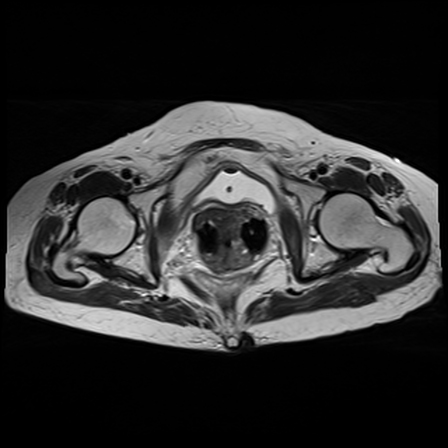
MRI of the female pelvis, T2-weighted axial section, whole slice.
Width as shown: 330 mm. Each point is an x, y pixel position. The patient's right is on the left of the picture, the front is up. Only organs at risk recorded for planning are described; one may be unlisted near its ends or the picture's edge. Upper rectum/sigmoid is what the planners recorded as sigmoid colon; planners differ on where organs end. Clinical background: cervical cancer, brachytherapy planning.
The slice passes about 1 cm caudal to the center of the femoral heads. Organs at risk on this image: the urinary bladder and the rectum. The rectum measures 4.2 x 2.1 cm (width x depth). The urinary bladder and the rectum lie 33 mm apart at their closest.
Structures:
- Urinary bladder: (230, 182)
- Rectum: (226, 287)